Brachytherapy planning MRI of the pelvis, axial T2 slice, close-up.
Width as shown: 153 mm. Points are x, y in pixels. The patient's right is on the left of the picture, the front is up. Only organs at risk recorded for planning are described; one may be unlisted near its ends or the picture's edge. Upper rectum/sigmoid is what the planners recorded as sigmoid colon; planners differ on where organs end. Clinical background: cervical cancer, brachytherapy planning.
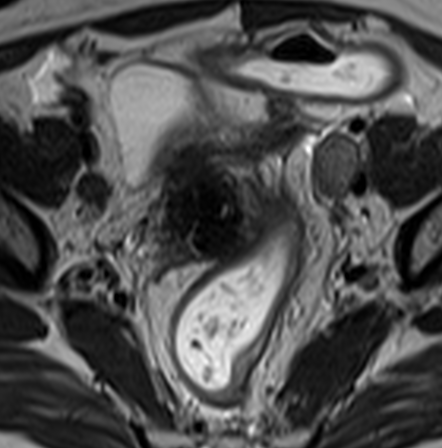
The upper rectum/sigmoid colon lies across the midline.
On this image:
- Bladder: (153, 105)
- Upper rectum/sigmoid colon: (222, 330)